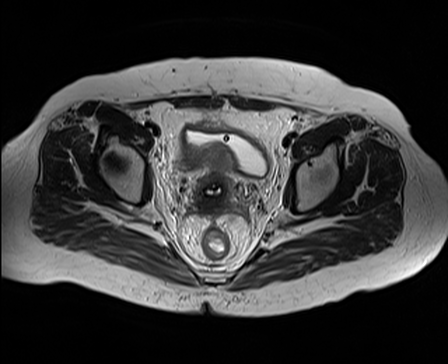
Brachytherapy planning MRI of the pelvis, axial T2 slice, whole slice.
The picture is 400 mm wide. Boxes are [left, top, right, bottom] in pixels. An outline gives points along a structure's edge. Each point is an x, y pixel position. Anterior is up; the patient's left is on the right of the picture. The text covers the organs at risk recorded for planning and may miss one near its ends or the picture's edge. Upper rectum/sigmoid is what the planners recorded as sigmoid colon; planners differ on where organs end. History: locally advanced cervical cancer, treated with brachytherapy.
The slice passes about 2.5 cm above the center of the femoral heads. The urinary bladder measures 80 x 50 mm (width x depth). The rectum is 25 x 29 mm in width and depth here.
Urinary bladder: box [181, 122, 269, 177].
The rectum occupies box [202, 227, 229, 258].